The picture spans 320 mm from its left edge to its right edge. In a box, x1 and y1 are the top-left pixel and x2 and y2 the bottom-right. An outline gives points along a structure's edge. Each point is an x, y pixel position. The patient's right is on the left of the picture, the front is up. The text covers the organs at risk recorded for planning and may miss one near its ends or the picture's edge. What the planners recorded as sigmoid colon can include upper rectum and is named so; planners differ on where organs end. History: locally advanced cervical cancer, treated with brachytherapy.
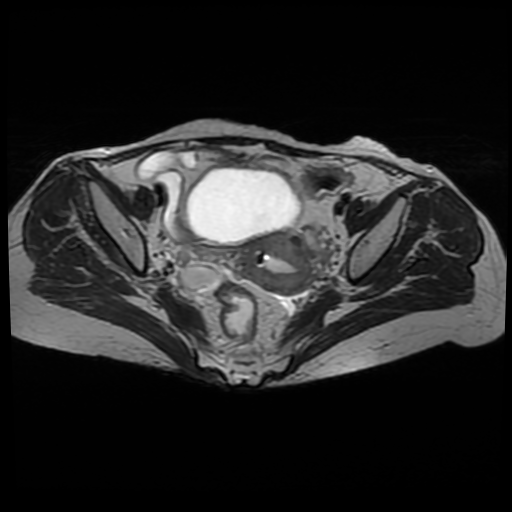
Pelvic MRI, axial T2-weighted image.
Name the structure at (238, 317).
Upper rectum/sigmoid colon.
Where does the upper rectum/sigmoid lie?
The upper rectum/sigmoid colon is seen to the patient's right of the midline.
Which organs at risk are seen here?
Organs at risk on this slice: the bladder and the upper rectum/sigmoid colon.
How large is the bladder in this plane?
The bladder measures 73 x 51 mm (width x depth).
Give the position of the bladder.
Outline 222,163 241,163 285,173 301,196 296,223 237,243 207,242 197,237 185,219 185,200 199,178 210,167.